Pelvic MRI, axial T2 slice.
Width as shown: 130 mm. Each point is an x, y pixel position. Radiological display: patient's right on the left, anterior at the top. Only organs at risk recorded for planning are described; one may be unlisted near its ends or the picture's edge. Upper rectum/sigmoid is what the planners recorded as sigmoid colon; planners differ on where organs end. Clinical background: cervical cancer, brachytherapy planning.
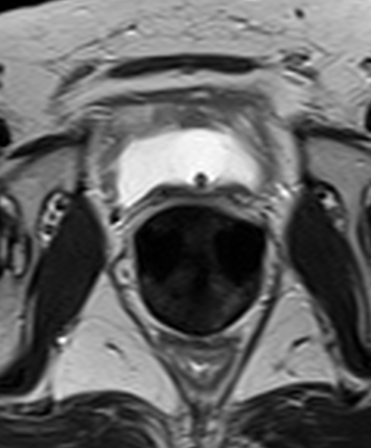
The bladder is 5.9 x 4.6 cm in width and depth on this image. A gap of 44 mm separates the bladder from the rectum on this image.
Positions:
- Bladder: (173, 142)
- Rectum: (198, 363)